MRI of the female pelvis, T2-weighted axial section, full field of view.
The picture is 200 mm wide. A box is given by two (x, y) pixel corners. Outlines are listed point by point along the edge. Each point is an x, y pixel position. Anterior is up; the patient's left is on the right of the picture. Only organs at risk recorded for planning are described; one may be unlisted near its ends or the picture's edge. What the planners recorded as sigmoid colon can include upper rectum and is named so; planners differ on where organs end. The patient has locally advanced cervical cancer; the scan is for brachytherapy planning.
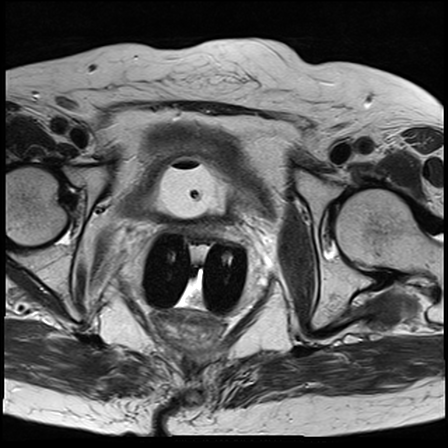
The slice passes about 0.5 cm below the center of the femoral heads. The urinary bladder measures 72 x 45 mm (width x depth). The rectum is 33 x 19 mm in width and depth here. The urinary bladder and the rectum lie 40 mm apart at their closest.
The urinary bladder is seen at outline (157, 123) (205, 123) (234, 136) (273, 196) (273, 216) (249, 210) (238, 223) (118, 216) (115, 205) (146, 172) (140, 142).
Rectum: outline (157, 311) (188, 311) (192, 315) (214, 318) (224, 322) (226, 331) (210, 350) (185, 352) (170, 343) (156, 326) (153, 315).
Right femoral head: outline (24, 167) (52, 177) (63, 212) (62, 231) (44, 242) (17, 242) (0, 231) (0, 178).